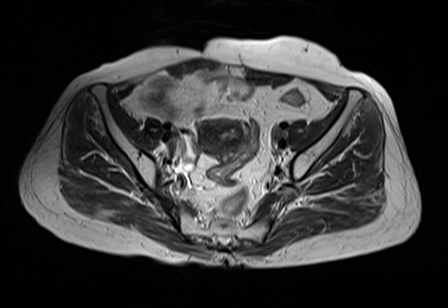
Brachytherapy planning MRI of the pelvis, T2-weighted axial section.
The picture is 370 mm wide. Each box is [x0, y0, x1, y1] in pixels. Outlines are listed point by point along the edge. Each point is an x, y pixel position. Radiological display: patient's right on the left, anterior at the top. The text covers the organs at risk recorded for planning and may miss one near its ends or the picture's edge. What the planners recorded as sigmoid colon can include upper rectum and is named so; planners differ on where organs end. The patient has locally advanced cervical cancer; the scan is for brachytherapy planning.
Level: about 5.5 cm cranial to the center of the femoral heads. This slice cuts the upper rectum/sigmoid colon in two places.
Structures:
- Upper rectum/sigmoid colon (part 1): outline 251,119 255,122 256,129 261,133 261,144 256,153 245,165 228,174 237,181 234,185 213,182 206,175 206,171 217,163 230,160 247,144 249,130 248,122
- Upper rectum/sigmoid colon (part 2): outline 241,188 244,188 248,192 248,196 242,203 241,209 235,214 224,212 220,207 221,200 228,195 235,193